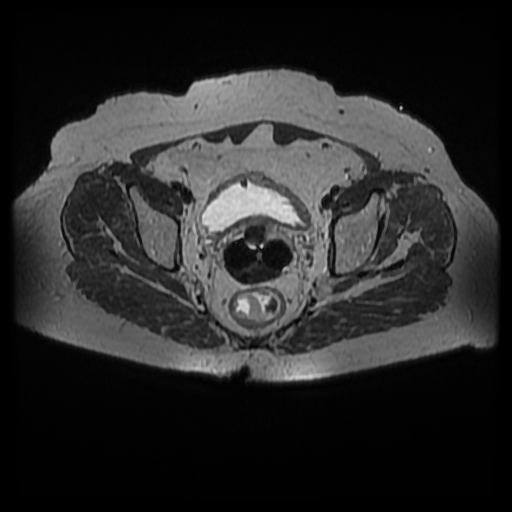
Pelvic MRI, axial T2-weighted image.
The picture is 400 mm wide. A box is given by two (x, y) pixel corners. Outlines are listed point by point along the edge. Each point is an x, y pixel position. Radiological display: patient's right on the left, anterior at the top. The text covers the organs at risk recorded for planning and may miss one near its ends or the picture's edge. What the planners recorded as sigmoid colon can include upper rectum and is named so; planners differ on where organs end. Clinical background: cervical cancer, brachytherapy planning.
Level: about 2 cm cranial to the center of the femoral heads. This slice includes the urinary bladder and the rectum. The rectum is 4.5 x 3.4 cm in width and depth here.
[{"name": "urinary bladder", "at": "outline (255, 171) (297, 194) (311, 211) (310, 223) (305, 227) (294, 227) (270, 218) (254, 217) (221, 236) (209, 235) (199, 218) (207, 198) (226, 180)"}, {"name": "rectum", "at": "outline (258, 286) (269, 286) (279, 291) (285, 298) (284, 311) (265, 326) (246, 328) (230, 315) (229, 303) (238, 291)"}]